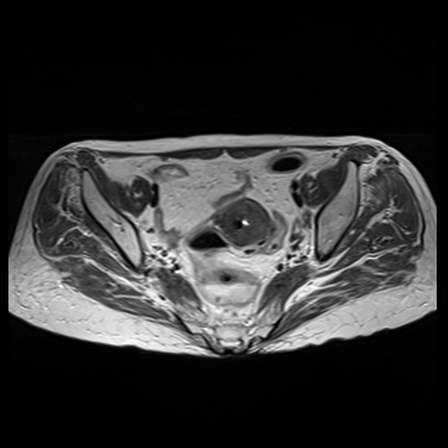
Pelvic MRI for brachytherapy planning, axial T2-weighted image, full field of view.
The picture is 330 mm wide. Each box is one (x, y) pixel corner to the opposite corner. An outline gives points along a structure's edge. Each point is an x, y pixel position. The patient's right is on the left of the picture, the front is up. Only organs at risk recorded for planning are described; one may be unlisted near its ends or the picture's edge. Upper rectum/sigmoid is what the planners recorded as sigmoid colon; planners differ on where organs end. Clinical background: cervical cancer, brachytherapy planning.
The slice passes about 5 cm above the center of the femoral heads. The upper rectum/sigmoid colon lies across the midline.
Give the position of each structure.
The upper rectum/sigmoid colon lies at box (183, 228) to (262, 304).